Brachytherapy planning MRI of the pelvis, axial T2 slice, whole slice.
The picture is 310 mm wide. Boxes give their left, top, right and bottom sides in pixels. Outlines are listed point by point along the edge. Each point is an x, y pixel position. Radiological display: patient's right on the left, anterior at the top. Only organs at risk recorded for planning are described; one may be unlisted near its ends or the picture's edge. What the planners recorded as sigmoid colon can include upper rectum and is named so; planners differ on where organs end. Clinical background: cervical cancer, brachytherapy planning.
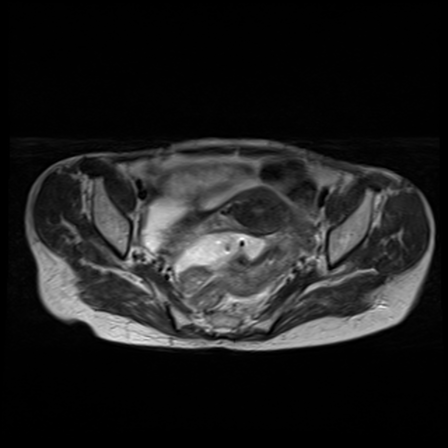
This image is taken about 4 cm above the center of the femoral heads. Organs at risk on this image: the urinary bladder and the upper rectum/sigmoid. The urinary bladder is 8.1 x 6.1 cm in width and depth on this image. The upper rectum/sigmoid lies across the midline.
The urinary bladder occupies outline (206, 164) (244, 165) (254, 171) (255, 179) (249, 185) (228, 186) (207, 209) (184, 216) (168, 231) (160, 249) (147, 249) (139, 235) (140, 219) (146, 202) (163, 175) (175, 167).
Upper rectum/sigmoid: outline (296, 226) (311, 227) (314, 240) (277, 280) (255, 291) (224, 297) (210, 308) (186, 303) (179, 290) (179, 282) (188, 270) (210, 268) (234, 256) (258, 258).